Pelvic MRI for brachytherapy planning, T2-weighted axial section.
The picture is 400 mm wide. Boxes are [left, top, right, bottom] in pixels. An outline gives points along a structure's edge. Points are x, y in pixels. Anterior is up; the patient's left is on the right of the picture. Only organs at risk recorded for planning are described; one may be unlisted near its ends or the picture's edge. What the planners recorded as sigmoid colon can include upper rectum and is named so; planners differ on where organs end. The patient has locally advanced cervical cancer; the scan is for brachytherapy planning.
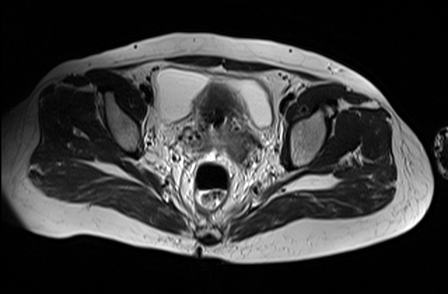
Level: about 2.5 cm above the center of the femoral heads. The urinary bladder is 106 x 54 mm in width and depth on this image.
The urinary bladder occupies outline 165,67 214,72 259,81 269,95 273,123 258,126 245,107 242,93 220,81 207,84 196,94 192,98 192,108 177,121 171,123 163,122 157,111 156,76.
Rectum: outline 205,160 223,165 228,172 227,195 221,205 210,212 200,210 193,198 195,172 199,163.